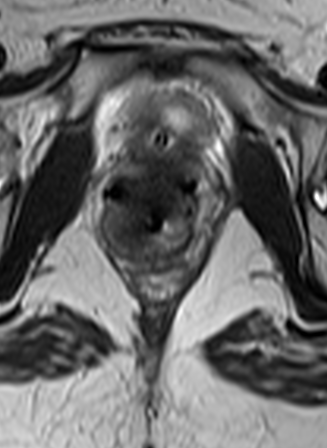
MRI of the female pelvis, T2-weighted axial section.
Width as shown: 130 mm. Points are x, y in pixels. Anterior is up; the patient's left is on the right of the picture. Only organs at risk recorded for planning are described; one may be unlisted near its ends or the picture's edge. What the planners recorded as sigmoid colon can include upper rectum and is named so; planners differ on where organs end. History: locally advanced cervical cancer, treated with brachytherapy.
The urinary bladder is 39 x 22 mm in width and depth on this image.
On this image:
- Urinary bladder: (184, 114)
- Rectum: (155, 284)